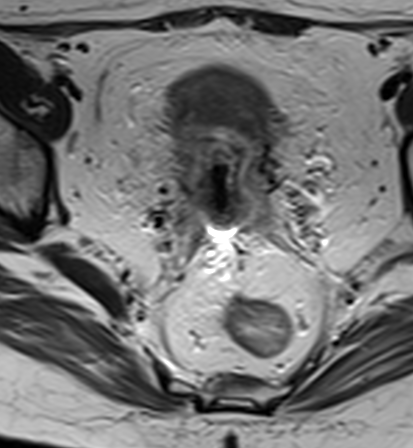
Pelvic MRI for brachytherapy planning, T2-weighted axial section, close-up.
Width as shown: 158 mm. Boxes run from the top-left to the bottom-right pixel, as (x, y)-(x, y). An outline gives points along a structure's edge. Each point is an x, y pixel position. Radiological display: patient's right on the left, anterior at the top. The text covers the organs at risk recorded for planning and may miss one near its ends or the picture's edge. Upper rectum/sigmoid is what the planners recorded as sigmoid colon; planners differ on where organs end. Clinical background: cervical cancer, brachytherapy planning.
Organs at risk on this slice: the rectum. The rectum is 27 x 26 mm in width and depth here.
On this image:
- Rectum: box (222, 295)-(291, 360)